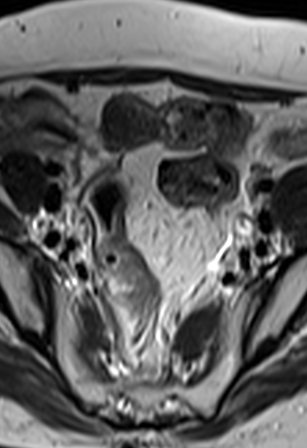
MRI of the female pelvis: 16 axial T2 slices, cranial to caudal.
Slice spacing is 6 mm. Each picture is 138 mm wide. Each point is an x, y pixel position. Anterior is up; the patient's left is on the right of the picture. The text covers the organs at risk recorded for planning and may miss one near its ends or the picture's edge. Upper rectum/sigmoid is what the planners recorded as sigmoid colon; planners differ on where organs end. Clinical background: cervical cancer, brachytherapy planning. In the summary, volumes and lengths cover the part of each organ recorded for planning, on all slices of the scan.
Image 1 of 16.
Points: upper rectum/sigmoid colon (126, 281). The upper rectum/sigmoid colon is seen to the patient's right of the midline.
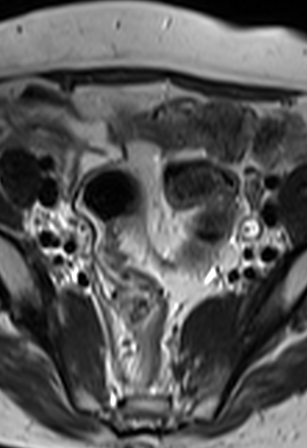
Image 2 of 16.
Points: upper rectum/sigmoid colon (131, 304). The upper rectum/sigmoid colon is seen to the patient's right of the midline.
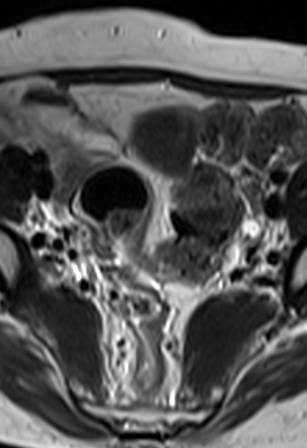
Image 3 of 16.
Points: upper rectum/sigmoid colon (115, 206). The upper rectum/sigmoid colon lies to the patient's right of the midline.
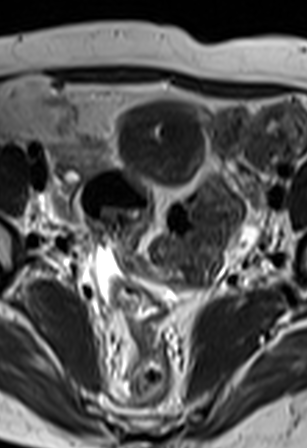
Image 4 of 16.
Points: upper rectum/sigmoid colon (118, 209).
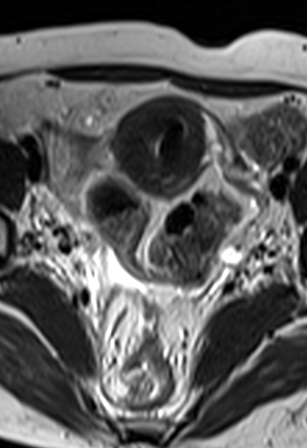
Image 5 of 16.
Points: upper rectum/sigmoid colon (131, 320).
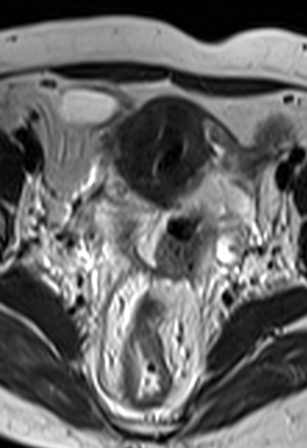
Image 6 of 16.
Points: bladder (87, 104), upper rectum/sigmoid colon (140, 345).
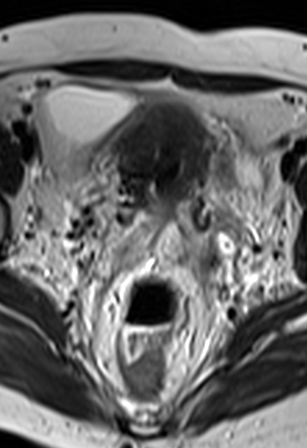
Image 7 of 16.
Points: bladder (part 1) (79, 112), bladder (part 2) (245, 168), upper rectum/sigmoid colon (145, 323). The upper rectum/sigmoid colon lies across the midline. This slice cuts the bladder in two places.
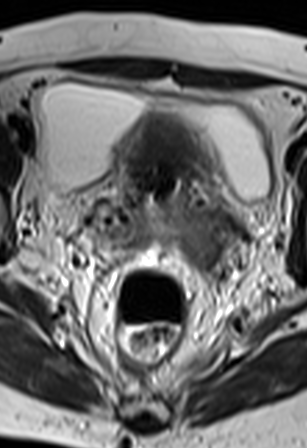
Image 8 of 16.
Points: bladder (81, 120), rectum (151, 304). The bladder measures 10.6 x 5.4 cm (width x depth).
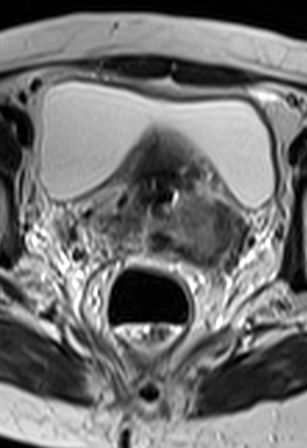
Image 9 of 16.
Points: bladder (90, 129), rectum (151, 309). The bladder measures 10.8 x 5.6 cm (width x depth). The rectum is 3.8 x 4.4 cm in width and depth here.
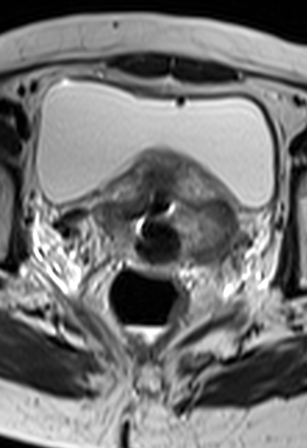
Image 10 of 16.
Points: bladder (93, 131), rectum (145, 304). The bladder is 11.0 x 5.9 cm in width and depth on this image. The rectum is 3.4 x 4.0 cm in width and depth here. The bladder and the rectum lie 36 mm apart at their closest.
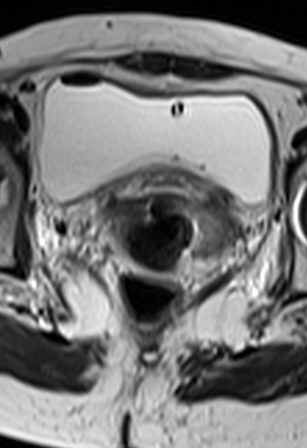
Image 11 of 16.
Points: bladder (93, 131), rectum (151, 301). The rectum is 3.0 x 3.1 cm in width and depth here. A gap of 39 mm separates the bladder from the rectum on this image.
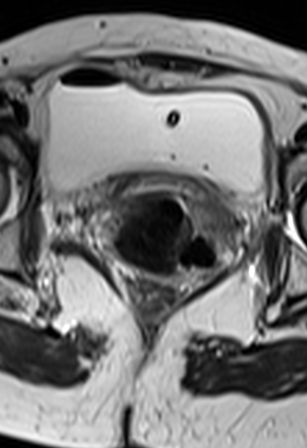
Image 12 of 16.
Points: bladder (98, 123), rectum (151, 298). The rectum is 2.4 x 1.6 cm in width and depth here.
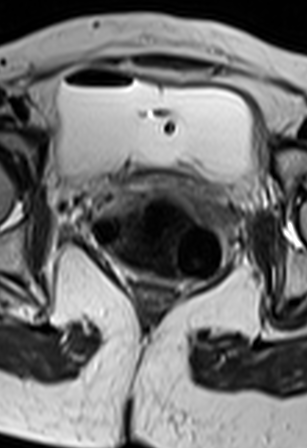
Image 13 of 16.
Points: bladder (109, 120), rectum (151, 298). The bladder is 9.6 x 5.4 cm in width and depth on this image.
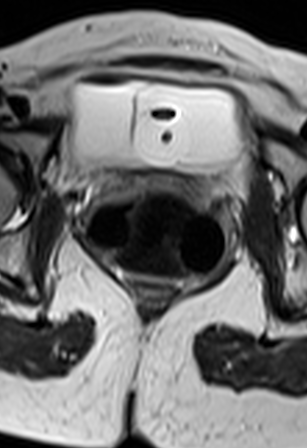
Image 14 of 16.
Points: bladder (118, 120), rectum (151, 298). The rectum measures 1.9 x 1.4 cm (width x depth).
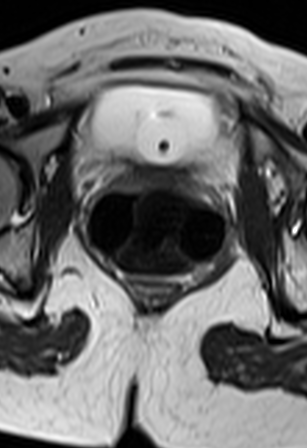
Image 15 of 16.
Points: bladder (137, 123), rectum (143, 293). The bladder measures 5.9 x 3.8 cm (width x depth).
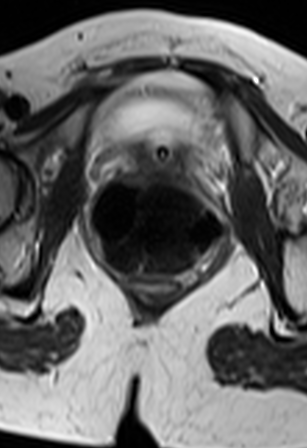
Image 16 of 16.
Points: bladder (165, 112), rectum (148, 298).
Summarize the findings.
- Bladder, as recorded: about 192 mL, 6.6 cm tall.
- The recorded part of the rectum is 5.4 cm tall, about 31 mL.
- The recorded part of the upper rectum/sigmoid colon is 4.2 cm tall, about 91 mL.
- The rectum is deepest on image 8 (48 mm front to back).